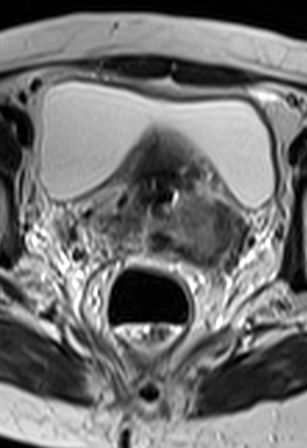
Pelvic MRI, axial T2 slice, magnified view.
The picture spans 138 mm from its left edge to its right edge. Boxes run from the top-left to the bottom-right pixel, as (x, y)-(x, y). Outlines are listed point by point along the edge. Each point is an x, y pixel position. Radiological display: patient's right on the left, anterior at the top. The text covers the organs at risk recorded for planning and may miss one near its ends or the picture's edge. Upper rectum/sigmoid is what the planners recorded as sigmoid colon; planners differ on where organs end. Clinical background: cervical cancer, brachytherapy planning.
The bladder measures 108 x 56 mm (width x depth). The rectum is 38 x 44 mm in width and depth here.
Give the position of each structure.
Bladder: box (39, 81)-(277, 205).
Rectum: box (108, 267)-(191, 363).